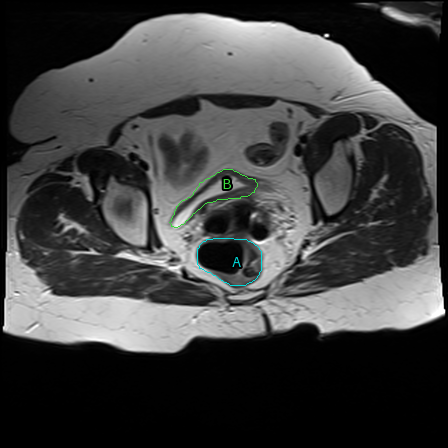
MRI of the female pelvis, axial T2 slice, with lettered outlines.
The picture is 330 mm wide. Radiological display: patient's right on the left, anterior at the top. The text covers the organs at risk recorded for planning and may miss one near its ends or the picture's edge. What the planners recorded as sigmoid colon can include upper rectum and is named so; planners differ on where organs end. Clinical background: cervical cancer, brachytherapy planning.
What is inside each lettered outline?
A: rectum
B: bladder
This image is taken about 2.5 cm above the center of the femoral heads.